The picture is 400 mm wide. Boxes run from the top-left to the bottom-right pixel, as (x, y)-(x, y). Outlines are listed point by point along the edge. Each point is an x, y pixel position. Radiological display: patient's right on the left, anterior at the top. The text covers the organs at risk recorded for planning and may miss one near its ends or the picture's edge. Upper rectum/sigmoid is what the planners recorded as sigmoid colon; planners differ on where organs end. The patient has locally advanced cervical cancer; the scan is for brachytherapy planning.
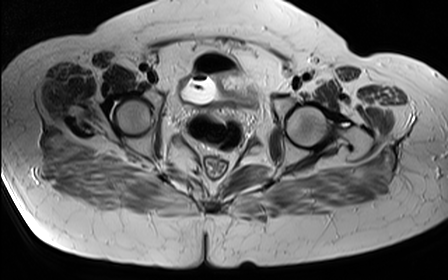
Brachytherapy planning MRI of the pelvis, axial T2-weighted image, full field of view.
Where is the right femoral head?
Box (116, 99)-(149, 133).
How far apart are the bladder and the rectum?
The urinary bladder and the rectum lie 45 mm apart at their closest.
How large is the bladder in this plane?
The urinary bladder measures 7.2 x 5.2 cm (width x depth).
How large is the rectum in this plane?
The rectum measures 2.4 x 2.2 cm (width x depth).
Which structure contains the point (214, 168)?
Rectum.
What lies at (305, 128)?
Left femoral head.